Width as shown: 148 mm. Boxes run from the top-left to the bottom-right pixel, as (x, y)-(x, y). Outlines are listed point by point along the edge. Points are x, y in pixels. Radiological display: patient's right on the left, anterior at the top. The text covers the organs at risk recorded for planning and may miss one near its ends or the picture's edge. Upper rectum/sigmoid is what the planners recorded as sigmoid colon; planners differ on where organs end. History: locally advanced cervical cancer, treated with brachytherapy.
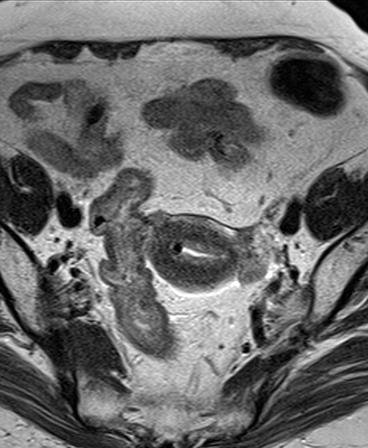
Pelvic MRI, axial T2 slice, close-up.
The upper rectum/sigmoid colon lies to the patient's right of the midline.
[{"name": "upper rectum/sigmoid colon", "at": "outline (120, 168) (142, 171) (151, 181) (139, 213) (150, 221) (142, 244) (143, 263) (171, 327) (168, 347) (162, 353) (151, 353) (129, 339) (120, 324) (112, 289) (100, 277) (106, 251) (90, 229) (90, 210)"}]